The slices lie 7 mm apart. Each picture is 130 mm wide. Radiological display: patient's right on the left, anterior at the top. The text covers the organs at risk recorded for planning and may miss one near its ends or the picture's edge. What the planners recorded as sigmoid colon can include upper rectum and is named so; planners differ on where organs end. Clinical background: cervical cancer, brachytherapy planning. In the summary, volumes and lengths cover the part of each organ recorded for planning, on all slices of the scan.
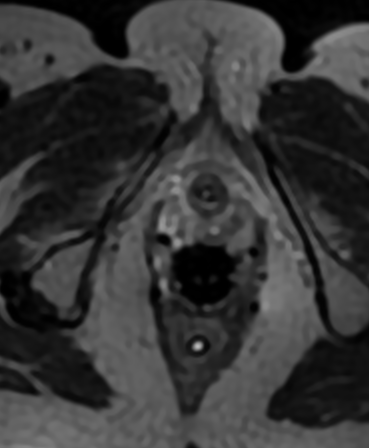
MRI of the female pelvis: 15 axial T2-weighted images, ordered from caudal to cranial.
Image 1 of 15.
Organs at risk on this slice: the rectum. The rectum is 2.1 x 2.0 cm in width and depth here.
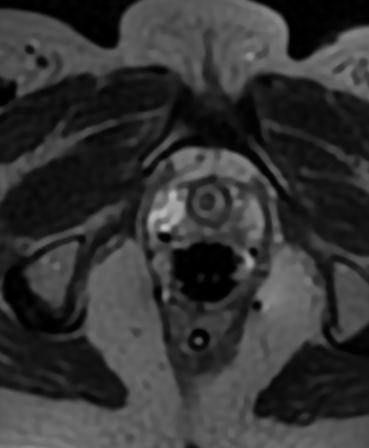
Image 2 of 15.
This slice includes the rectum.
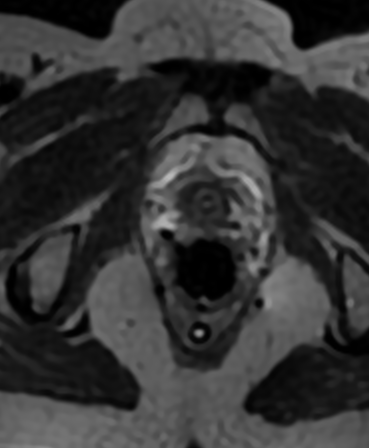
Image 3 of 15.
Organs at risk on this slice: the rectum.
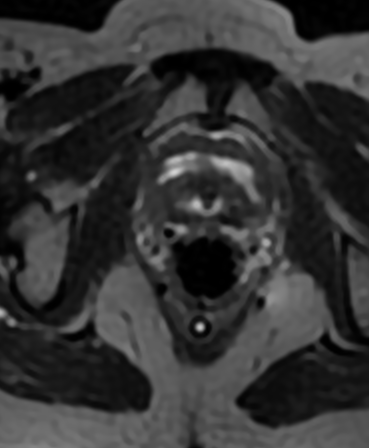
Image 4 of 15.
Organs at risk on this slice: the urinary bladder and the rectum. The urinary bladder is 4.2 x 2.2 cm in width and depth on this image.
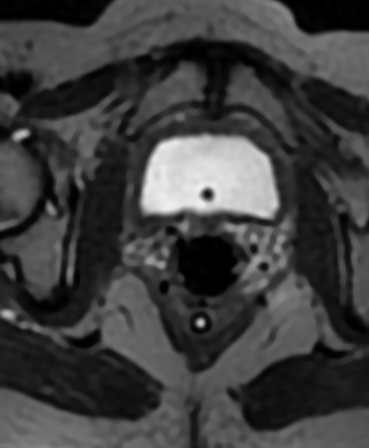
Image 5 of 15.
Organs at risk on this slice: the urinary bladder and the rectum.
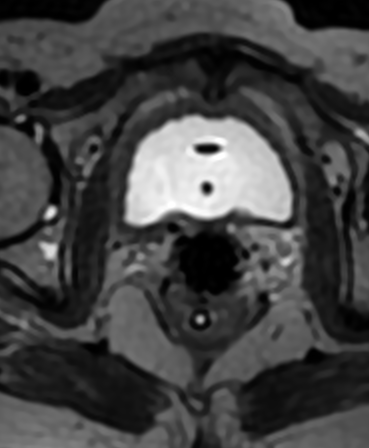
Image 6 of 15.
Organs at risk on this image: the urinary bladder and the rectum. The rectum is 3.1 x 2.3 cm in width and depth here.
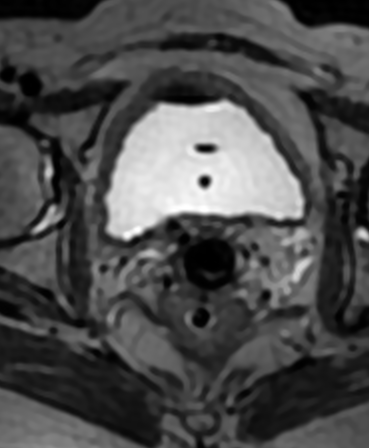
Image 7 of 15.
Organs at risk on this image: the urinary bladder and the rectum. The urinary bladder measures 7.5 x 6.3 cm (width x depth). The rectum measures 3.4 x 2.7 cm (width x depth). The urinary bladder and the rectum lie 20 mm apart at their closest.
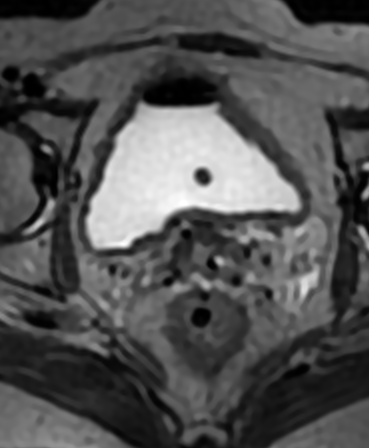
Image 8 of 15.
Organs at risk on this image: the urinary bladder and the rectum. A gap of 22 mm separates the urinary bladder from the rectum on this image.
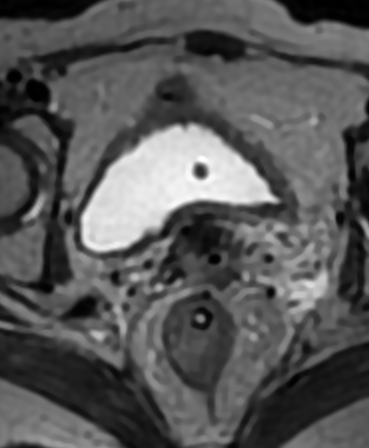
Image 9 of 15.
Organs at risk on this image: the urinary bladder and the rectum. The urinary bladder measures 7.8 x 6.4 cm (width x depth). The urinary bladder and the rectum lie 24 mm apart at their closest.
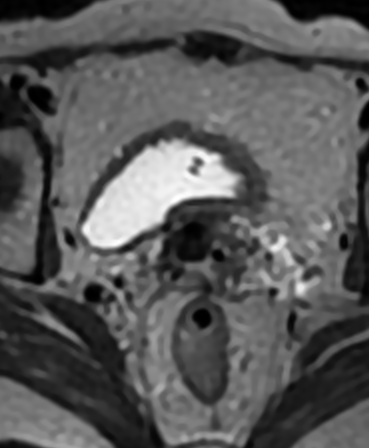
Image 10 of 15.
This slice includes the urinary bladder and the rectum.
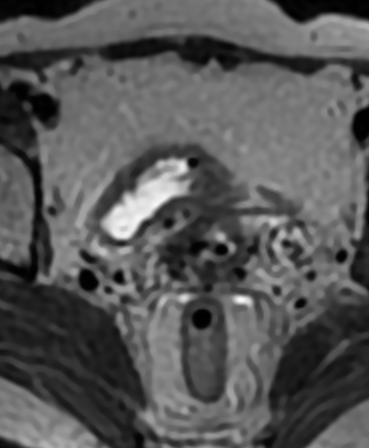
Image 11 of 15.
This slice includes the urinary bladder and the rectum. The urinary bladder measures 5.6 x 3.5 cm (width x depth).
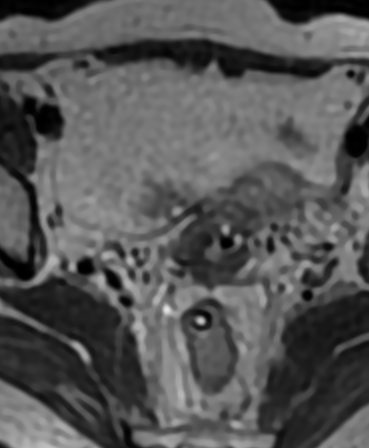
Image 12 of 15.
Organs at risk on this image: the urinary bladder and the rectum.
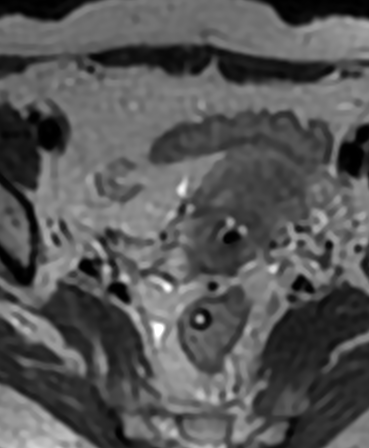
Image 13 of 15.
Organs at risk on this image: the upper rectum/sigmoid. The upper rectum/sigmoid is seen across the midline.
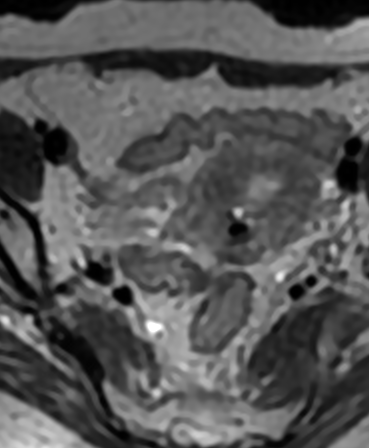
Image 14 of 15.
Organs at risk on this image: the upper rectum/sigmoid. The upper rectum/sigmoid lies across the midline.
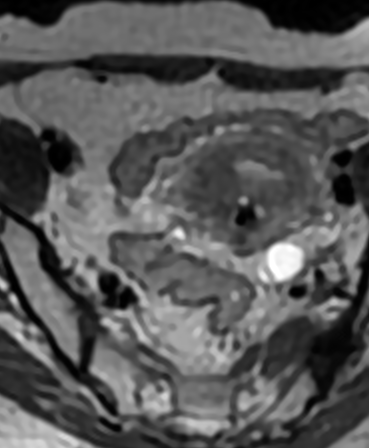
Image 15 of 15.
Organs at risk on this image: the upper rectum/sigmoid. The upper rectum/sigmoid lies across the midline.
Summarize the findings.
- The urinary bladder takes up about 121 mL and is 6.3 cm tall as recorded.
- The recorded part of the rectum is 8.4 cm tall, about 37 mL.
- The recorded part of the upper rectum/sigmoid is 2.1 cm tall, about 17 mL.
- The rectum is deepest on image 10 (37 mm front to back).